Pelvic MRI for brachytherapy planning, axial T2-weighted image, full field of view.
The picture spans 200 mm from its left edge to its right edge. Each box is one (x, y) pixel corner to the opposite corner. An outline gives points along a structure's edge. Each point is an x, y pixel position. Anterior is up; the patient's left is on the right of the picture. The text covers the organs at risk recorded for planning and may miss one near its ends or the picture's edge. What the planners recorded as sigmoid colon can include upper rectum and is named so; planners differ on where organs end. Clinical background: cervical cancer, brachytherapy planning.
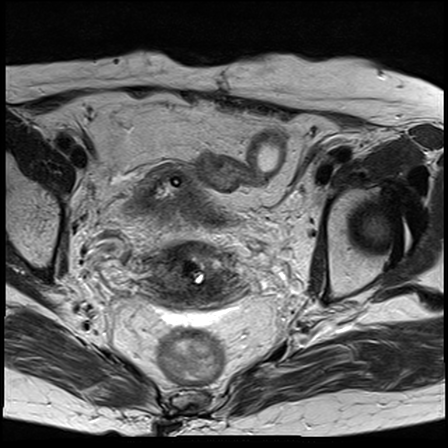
The slice passes about 1.5 cm cranial to the center of the femoral heads. Organs at risk on this image: the bladder, the rectum and the left femoral head. The bladder measures 46 x 29 mm (width x depth). The rectum measures 31 x 26 mm (width x depth).
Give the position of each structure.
The bladder occupies outline 161,163 174,163 186,170 203,193 227,212 227,221 205,226 128,212 126,199 130,192 153,167.
The rectum occupies outline 175,326 202,331 219,343 224,366 214,377 199,384 179,384 163,373 157,361 157,345.
The left femoral head is seen at outline 367,209 378,209 388,217 388,235 377,247 370,247 359,241 353,233 354,216.